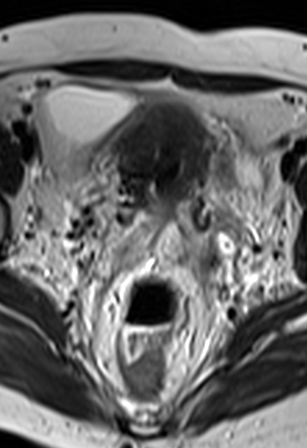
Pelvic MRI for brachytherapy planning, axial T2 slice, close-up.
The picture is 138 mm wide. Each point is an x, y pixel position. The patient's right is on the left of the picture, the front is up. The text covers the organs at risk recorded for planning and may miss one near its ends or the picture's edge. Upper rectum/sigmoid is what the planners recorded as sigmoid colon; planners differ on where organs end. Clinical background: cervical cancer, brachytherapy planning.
This slice includes the bladder and the upper rectum/sigmoid. The upper rectum/sigmoid is seen across the midline. The bladder appears as two separate parts on this slice.
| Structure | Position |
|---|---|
| bladder (part 1) | (79, 112) |
| bladder (part 2) | (245, 168) |
| upper rectum/sigmoid | (145, 323) |